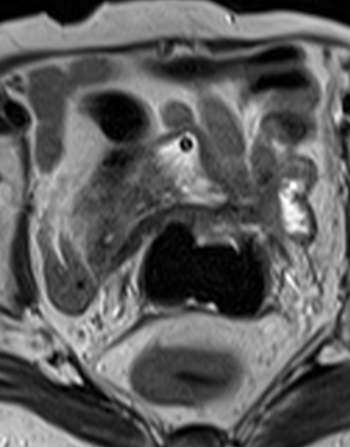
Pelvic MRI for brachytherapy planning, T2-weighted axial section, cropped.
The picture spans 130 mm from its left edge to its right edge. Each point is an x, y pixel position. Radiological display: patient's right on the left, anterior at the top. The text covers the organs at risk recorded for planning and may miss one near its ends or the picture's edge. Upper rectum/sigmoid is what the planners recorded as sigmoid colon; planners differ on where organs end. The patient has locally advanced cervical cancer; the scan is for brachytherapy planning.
This slice includes the bladder and the rectum. The bladder is 3.1 x 4.0 cm in width and depth on this image.
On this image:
- Bladder: (179, 160)
- Rectum: (165, 371)